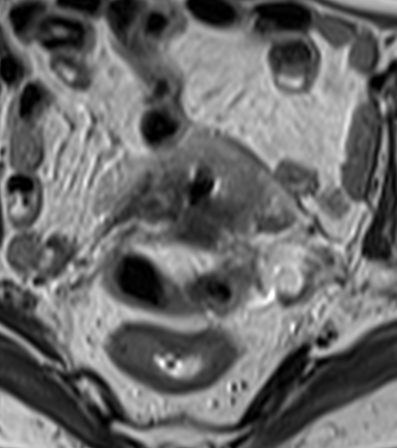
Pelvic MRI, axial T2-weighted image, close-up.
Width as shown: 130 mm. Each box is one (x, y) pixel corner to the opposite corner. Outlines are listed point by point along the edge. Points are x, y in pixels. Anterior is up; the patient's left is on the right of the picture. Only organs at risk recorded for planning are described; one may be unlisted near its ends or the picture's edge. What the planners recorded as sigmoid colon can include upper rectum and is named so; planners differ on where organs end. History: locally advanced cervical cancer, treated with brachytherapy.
The rectum measures 44 x 24 mm (width x depth).
The rectum occupies outline 128,322 222,332 235,346 235,366 225,379 185,393 142,386 108,359 105,329.